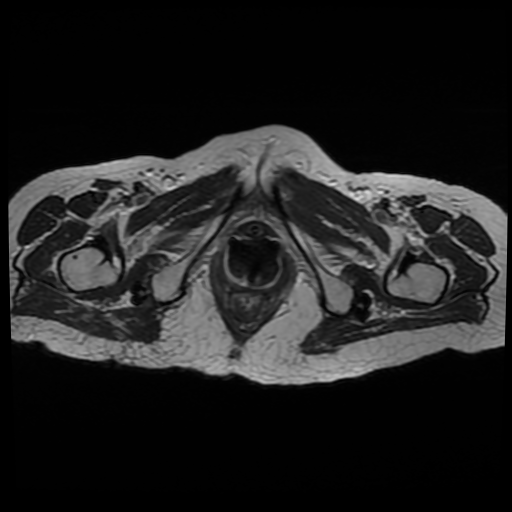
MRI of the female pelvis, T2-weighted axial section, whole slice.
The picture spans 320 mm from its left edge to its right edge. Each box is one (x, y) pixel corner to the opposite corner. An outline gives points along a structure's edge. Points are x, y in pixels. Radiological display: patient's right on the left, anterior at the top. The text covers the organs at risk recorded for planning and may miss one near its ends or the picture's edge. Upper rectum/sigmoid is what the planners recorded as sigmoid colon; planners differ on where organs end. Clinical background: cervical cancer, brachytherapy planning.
This image is taken about 4.5 cm below the center of the femoral heads. The rectum measures 2.6 x 2.1 cm (width x depth).
[{"name": "rectum", "at": "outline 232,291 267,292 269,302 259,320 254,323 243,323 235,317 229,305 229,294"}]